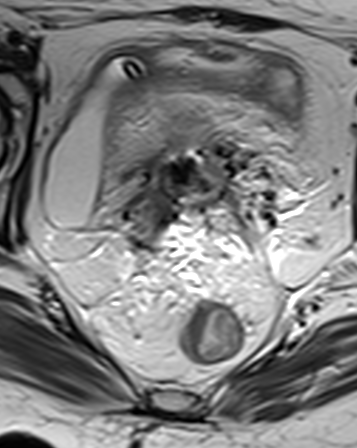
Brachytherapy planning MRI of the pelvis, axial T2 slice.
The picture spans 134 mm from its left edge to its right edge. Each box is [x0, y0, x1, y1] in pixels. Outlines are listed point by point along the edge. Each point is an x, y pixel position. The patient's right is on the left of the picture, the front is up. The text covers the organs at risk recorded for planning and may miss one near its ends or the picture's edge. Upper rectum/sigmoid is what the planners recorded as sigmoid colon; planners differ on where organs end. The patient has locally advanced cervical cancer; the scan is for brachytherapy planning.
This slice includes the urinary bladder and the rectum. The urinary bladder is 10.2 x 7.2 cm in width and depth on this image. The urinary bladder and the rectum lie 51 mm apart at their closest.
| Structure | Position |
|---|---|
| urinary bladder | outline 176,40 215,40 286,57 303,80 306,117 297,122 215,83 139,86 114,108 94,218 80,230 55,227 40,210 38,179 71,100 111,52 |
| rectum | box [181, 302, 242, 360] |